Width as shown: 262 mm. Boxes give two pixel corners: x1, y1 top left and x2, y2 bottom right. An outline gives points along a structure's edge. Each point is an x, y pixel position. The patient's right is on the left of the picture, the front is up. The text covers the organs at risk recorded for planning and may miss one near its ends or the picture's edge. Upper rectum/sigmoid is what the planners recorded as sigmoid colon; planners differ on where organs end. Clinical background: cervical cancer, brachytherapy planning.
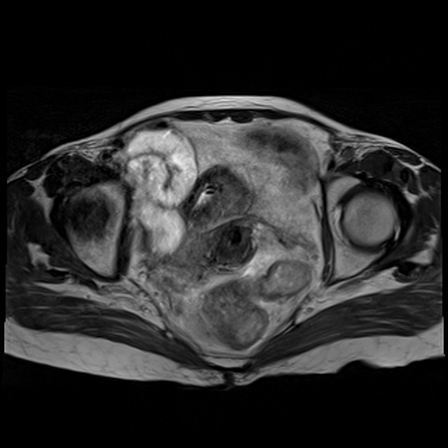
MRI of the female pelvis, axial T2-weighted image.
The slice passes about 1.5 cm above the center of the femoral heads. The bladder measures 3.8 x 3.4 cm (width x depth). The upper rectum/sigmoid colon lies across the midline.
[{"name": "bladder", "at": "outline 217,165 227,165 233,171 247,195 245,206 219,219 202,223 188,220 184,216 185,200 205,175"}, {"name": "upper rectum/sigmoid colon", "at": "outline 273,262 303,263 310,277 291,291 245,296 266,312 265,326 249,343 230,345 217,338 199,317 203,291 224,277 265,273"}, {"name": "left femoral head", "at": "outline 361,193 384,196 395,207 392,228 385,238 374,245 354,244 343,233 346,206 352,198"}]